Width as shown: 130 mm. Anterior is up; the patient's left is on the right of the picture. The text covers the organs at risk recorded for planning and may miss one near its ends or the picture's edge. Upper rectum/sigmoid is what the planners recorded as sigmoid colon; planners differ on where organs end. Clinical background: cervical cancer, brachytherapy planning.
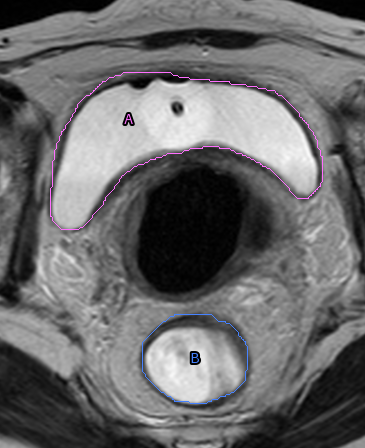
Brachytherapy planning MRI of the pelvis, T2-weighted axial section, with some structures outlined and lettered.
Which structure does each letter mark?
A: bladder
B: rectum
The rectum is 3.8 x 3.2 cm in width and depth here. A gap of 44 mm separates the bladder from the rectum on this image.